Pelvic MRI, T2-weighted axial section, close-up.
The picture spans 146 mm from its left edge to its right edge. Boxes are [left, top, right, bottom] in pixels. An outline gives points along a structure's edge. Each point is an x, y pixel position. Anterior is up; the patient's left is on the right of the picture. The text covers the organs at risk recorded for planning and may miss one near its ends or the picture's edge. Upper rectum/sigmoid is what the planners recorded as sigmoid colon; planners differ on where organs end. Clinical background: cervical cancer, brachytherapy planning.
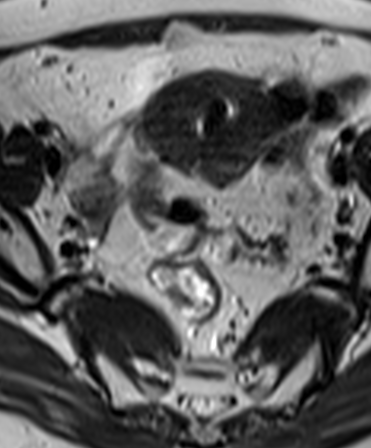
This slice includes the upper rectum/sigmoid colon.
The upper rectum/sigmoid colon is seen at box [130, 162, 219, 324].